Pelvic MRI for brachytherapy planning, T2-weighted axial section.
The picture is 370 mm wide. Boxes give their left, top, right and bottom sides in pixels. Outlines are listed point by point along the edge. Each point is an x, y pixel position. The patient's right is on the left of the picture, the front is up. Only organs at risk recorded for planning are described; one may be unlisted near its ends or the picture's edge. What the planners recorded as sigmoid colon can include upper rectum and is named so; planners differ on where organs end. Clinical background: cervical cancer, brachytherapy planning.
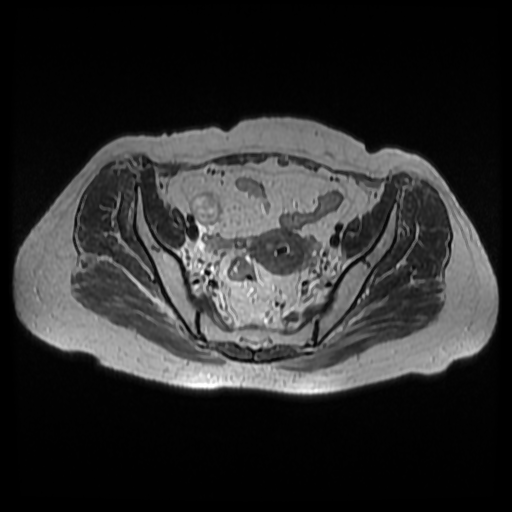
This image is taken about 5 cm above the center of the femoral heads. The upper rectum/sigmoid lies to the patient's right of the midline.
Upper rectum/sigmoid: outline (239, 256) (242, 257) (243, 259) (247, 260) (253, 265) (254, 267) (253, 278) (251, 279) (242, 278) (235, 280) (227, 278) (226, 272) (228, 268) (234, 260).